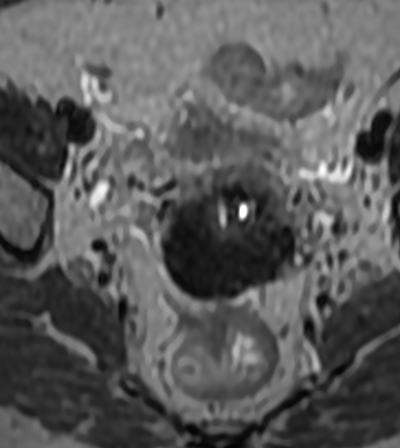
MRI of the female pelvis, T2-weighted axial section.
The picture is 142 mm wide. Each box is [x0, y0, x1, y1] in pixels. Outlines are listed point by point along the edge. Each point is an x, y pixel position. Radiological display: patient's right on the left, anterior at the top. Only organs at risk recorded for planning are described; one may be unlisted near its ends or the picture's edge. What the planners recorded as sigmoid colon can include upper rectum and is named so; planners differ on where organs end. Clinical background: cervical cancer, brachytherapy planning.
The bladder measures 42 x 25 mm (width x depth).
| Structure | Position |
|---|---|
| bladder | outline 187,88 194,91 196,99 234,135 269,137 275,143 273,150 190,157 163,146 159,139 159,128 165,115 |
| rectum | box [176, 308, 276, 399] |